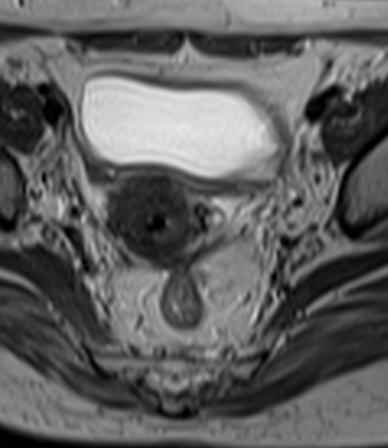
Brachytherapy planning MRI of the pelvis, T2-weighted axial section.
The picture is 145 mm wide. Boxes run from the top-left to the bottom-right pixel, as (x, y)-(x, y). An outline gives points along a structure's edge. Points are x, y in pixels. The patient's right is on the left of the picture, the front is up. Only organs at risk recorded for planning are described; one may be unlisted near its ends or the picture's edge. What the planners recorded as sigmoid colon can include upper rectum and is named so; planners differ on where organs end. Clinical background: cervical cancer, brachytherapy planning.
The rectum measures 15 x 23 mm (width x depth).
[{"name": "urinary bladder", "at": "box (78, 68)-(285, 178)"}, {"name": "rectum", "at": "box (163, 267)-(201, 328)"}]